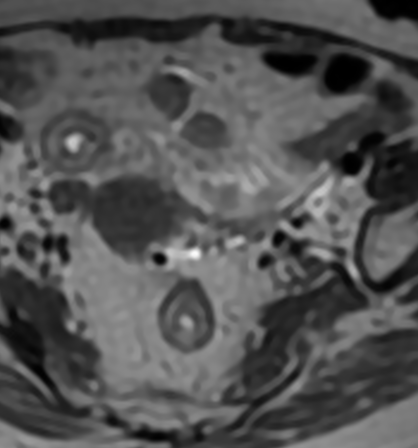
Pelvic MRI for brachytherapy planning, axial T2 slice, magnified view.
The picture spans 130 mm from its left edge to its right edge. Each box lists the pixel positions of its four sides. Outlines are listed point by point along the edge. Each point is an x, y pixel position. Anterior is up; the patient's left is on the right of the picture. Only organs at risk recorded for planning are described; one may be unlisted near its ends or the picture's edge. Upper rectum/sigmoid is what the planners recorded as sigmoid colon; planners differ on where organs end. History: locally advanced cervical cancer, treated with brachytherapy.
This slice includes the rectum. The rectum measures 1.9 x 2.3 cm (width x depth).
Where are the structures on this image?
The rectum is seen at box left=158, top=277, right=216, bottom=350.